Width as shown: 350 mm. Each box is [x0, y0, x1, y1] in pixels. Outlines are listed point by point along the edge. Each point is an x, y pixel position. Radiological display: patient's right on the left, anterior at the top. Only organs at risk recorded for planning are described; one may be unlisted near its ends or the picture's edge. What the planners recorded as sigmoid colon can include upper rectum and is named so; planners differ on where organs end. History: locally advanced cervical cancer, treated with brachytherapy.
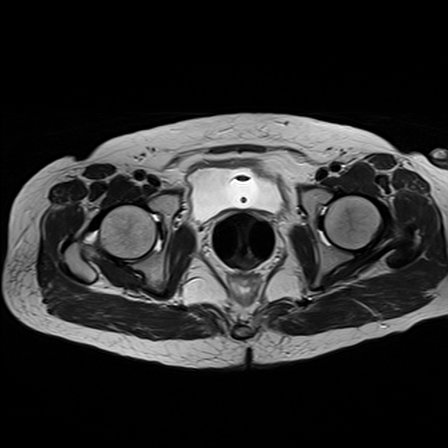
MRI of the female pelvis, T2-weighted axial section.
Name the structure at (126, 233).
Right femoral head.
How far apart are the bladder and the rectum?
The urinary bladder and the rectum lie 44 mm apart at their closest.
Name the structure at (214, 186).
Urinary bladder.
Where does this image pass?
This image is taken near the widest part of the femoral heads.
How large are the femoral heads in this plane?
In this plane the right femoral head is 47 mm across and the left 46 mm.
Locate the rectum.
Outline 230,273 238,276 258,275 261,277 259,280 263,286 261,289 256,289 251,300 247,304 244,304 237,297 227,282 227,276.